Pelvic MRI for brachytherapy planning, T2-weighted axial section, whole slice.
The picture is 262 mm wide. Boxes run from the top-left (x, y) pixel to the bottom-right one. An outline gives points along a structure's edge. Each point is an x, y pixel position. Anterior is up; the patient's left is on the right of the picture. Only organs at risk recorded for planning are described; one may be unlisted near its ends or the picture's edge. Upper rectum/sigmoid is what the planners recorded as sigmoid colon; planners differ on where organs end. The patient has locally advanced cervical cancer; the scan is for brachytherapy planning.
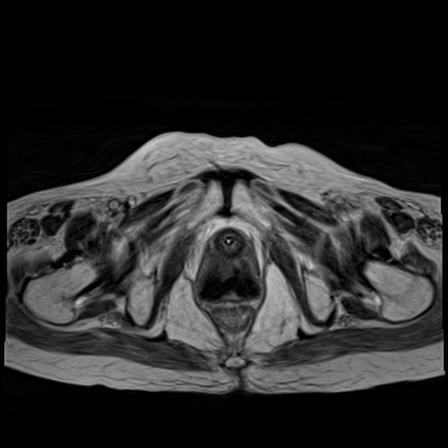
This image is taken about 2 cm caudal to the center of the femoral heads. The rectum measures 2.5 x 1.5 cm (width x depth).
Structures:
- Rectum: box (211, 305) to (252, 329)